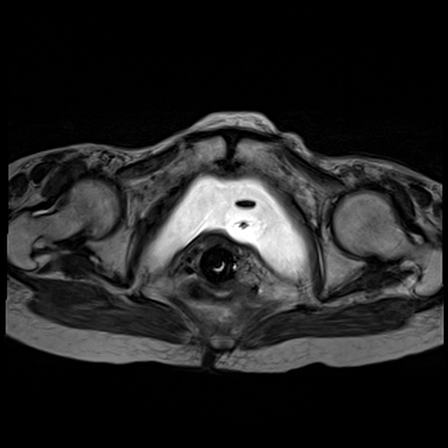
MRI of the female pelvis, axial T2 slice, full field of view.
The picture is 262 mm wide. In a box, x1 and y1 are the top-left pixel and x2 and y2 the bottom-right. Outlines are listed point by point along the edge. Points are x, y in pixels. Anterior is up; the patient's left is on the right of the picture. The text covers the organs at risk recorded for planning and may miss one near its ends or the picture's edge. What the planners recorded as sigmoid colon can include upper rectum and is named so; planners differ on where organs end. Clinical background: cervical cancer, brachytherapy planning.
The slice passes about 1 cm below the center of the femoral heads. Organs at risk on this slice: the urinary bladder and the rectum. The urinary bladder measures 102 x 67 mm (width x depth). The rectum measures 46 x 29 mm (width x depth).
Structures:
- Urinary bladder: box x1=136 y1=168 x2=308 y2=282
- Rectum: box x1=183 y1=281 x2=261 y2=329